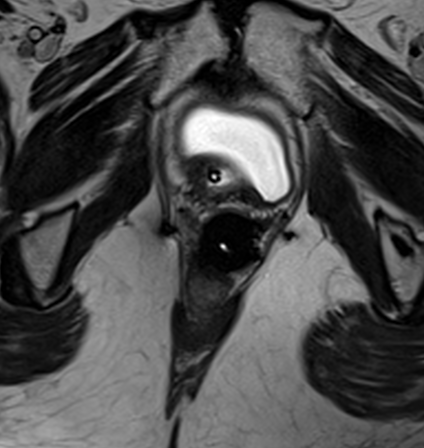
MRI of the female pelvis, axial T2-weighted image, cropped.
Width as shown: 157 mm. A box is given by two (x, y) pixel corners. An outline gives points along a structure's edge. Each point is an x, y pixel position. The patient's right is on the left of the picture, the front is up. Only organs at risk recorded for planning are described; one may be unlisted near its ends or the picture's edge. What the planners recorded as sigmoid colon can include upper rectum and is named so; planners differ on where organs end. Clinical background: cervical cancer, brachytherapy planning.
The bladder is 41 x 38 mm in width and depth on this image.
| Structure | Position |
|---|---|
| bladder | outline (197, 100) (210, 109) (237, 111) (277, 135) (288, 160) (288, 191) (283, 197) (261, 199) (248, 193) (222, 164) (182, 155) (182, 122) |